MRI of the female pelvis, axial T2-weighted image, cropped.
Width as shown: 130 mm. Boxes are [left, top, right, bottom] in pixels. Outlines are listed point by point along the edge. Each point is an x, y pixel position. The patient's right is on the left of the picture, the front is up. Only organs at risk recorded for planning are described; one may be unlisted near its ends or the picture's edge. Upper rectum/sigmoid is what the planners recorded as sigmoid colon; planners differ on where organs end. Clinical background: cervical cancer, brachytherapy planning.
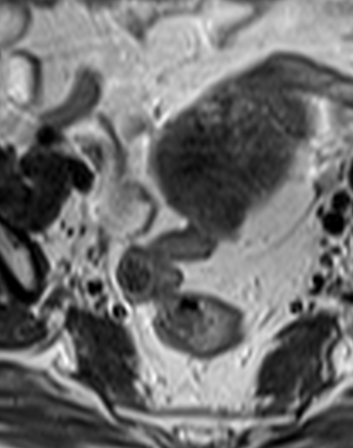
This slice includes the upper rectum/sigmoid colon. The upper rectum/sigmoid colon is seen across the midline.
Positions:
- Upper rectum/sigmoid colon: box [116, 224, 244, 356]